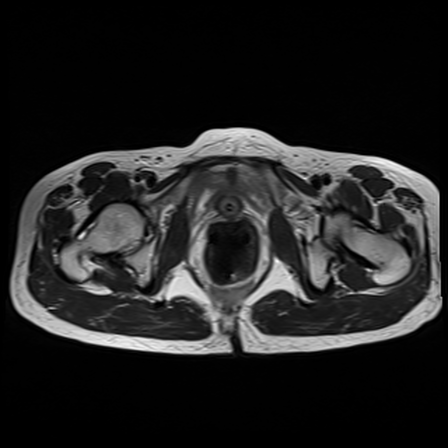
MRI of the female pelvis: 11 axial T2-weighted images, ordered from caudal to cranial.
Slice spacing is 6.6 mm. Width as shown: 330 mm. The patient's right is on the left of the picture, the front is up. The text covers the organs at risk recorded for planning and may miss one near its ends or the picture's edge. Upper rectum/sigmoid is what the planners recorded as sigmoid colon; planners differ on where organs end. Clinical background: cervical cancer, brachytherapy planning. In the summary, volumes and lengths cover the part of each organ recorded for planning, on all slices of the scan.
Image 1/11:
This image is taken about 1.5 cm caudal to the center of the femoral heads. This slice includes the bladder and the rectum. A gap of 51 mm separates the bladder from the rectum on this image.
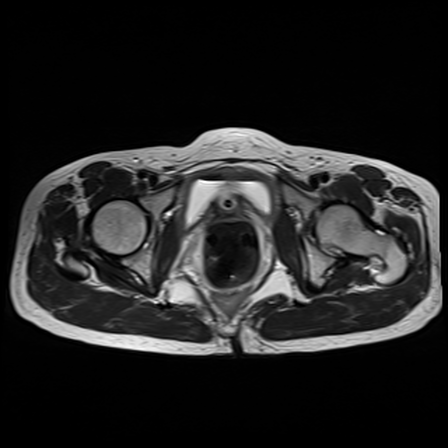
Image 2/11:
This image is taken about 1 cm caudal to the center of the femoral heads. This slice includes the bladder, the rectum and the right femoral head.
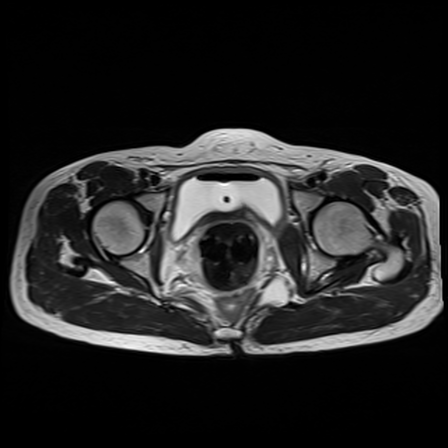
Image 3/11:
This image is taken near the widest part of the femoral heads. Organs at risk on this slice: the bladder, the rectum and both femoral heads. The bladder is 8.5 x 5.6 cm in width and depth on this image.
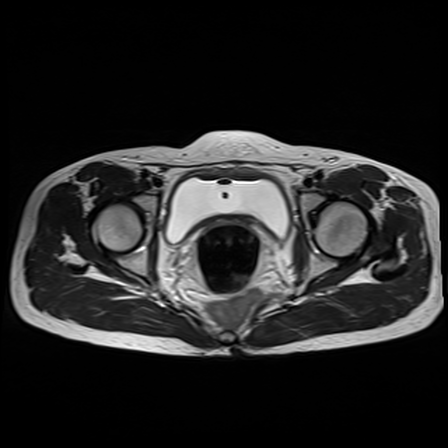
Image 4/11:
Level: near the widest part of the femoral heads. Organs at risk on this slice: the bladder, the rectum and both femoral heads.
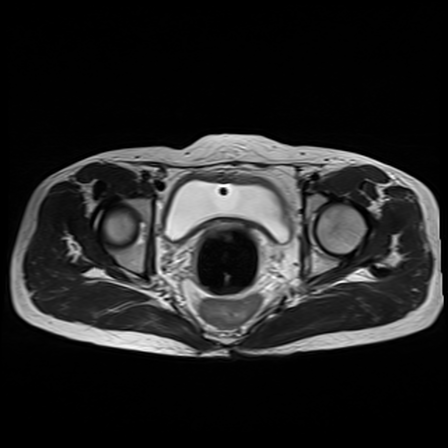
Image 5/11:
Level: about 1 cm above the center of the femoral heads. This slice includes the bladder, the rectum and both femoral heads.
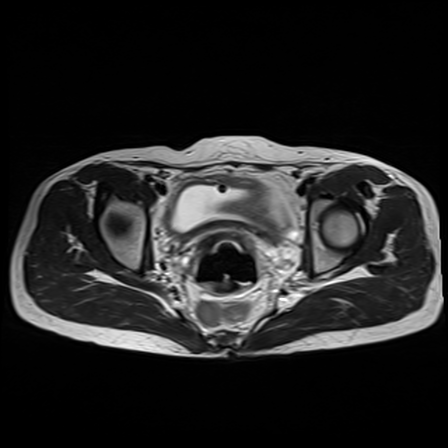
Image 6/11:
This image is taken about 2 cm above the center of the femoral heads. This slice includes the bladder, the rectum and the left femoral head.
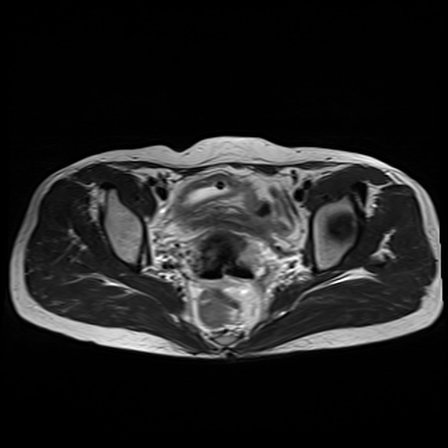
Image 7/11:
This image is taken about 2.5 cm cranial to the center of the femoral heads. This slice includes the bladder and the rectum.
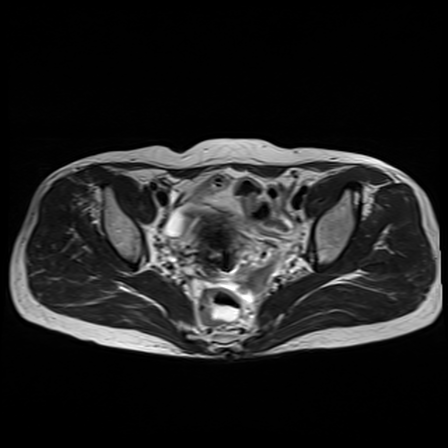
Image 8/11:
The slice passes about 3 cm above the center of the femoral heads. This slice includes the bladder and the rectum.
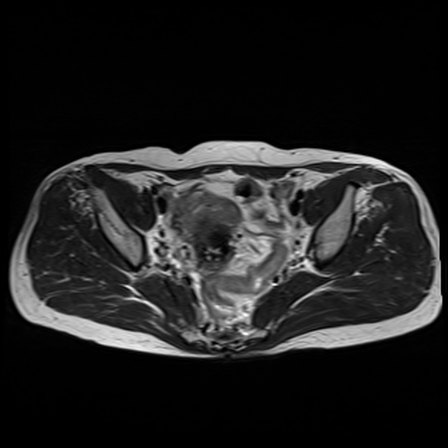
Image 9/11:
Level: about 4 cm above the center of the femoral heads. Organs at risk on this image: the upper rectum/sigmoid colon. The upper rectum/sigmoid colon lies across the midline.
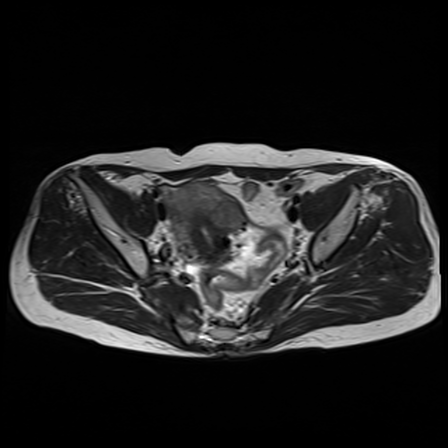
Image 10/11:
Level: about 4.5 cm cranial to the center of the femoral heads. Organs at risk on this image: the upper rectum/sigmoid colon. The upper rectum/sigmoid colon is seen across the midline.
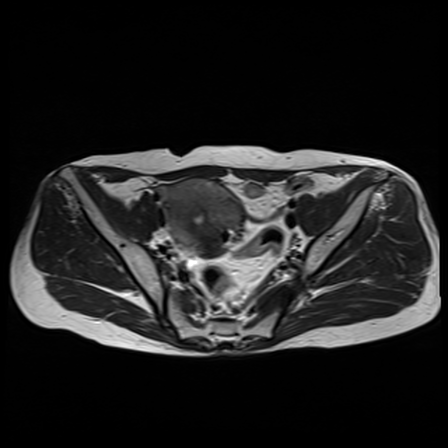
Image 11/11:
The slice passes about 5 cm cranial to the center of the femoral heads. Organs at risk on this slice: the upper rectum/sigmoid colon. This slice cuts the upper rectum/sigmoid colon in two places.
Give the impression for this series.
- Bladder, as recorded: about 108 mL, 5.3 cm tall.
- The recorded part of the rectum is 5.0 cm tall, about 28 mL.
- The recorded part of the upper rectum/sigmoid colon is 2.0 cm tall, about 24 mL.
- The rectum is deepest on image 4 (29 mm front to back).
- The femoral heads are widest near image 3.